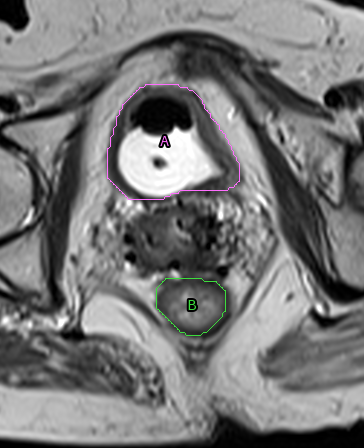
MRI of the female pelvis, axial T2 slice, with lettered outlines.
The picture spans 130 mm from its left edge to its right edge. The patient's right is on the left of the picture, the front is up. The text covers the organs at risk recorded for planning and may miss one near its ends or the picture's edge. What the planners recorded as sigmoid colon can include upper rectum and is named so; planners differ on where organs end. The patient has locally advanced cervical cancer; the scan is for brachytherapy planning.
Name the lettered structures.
A: bladder
B: rectum
The bladder measures 47 x 41 mm (width x depth). A gap of 29 mm separates the bladder from the rectum on this image.